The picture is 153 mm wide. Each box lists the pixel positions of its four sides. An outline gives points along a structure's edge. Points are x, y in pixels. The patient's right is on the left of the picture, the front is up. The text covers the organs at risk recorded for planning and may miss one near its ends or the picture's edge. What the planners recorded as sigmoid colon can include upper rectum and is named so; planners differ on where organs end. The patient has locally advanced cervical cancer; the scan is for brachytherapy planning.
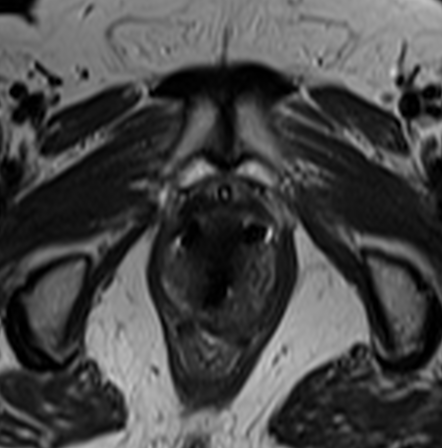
MRI of the female pelvis, axial T2 slice.
The rectum measures 2.5 x 2.0 cm (width x depth).
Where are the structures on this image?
The rectum lies at box left=167, top=325, right=239, bottom=381.